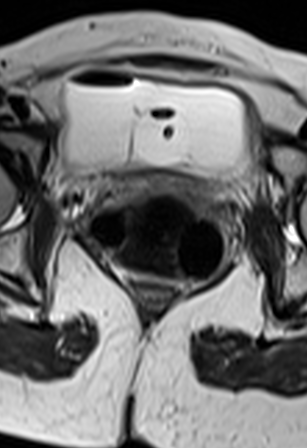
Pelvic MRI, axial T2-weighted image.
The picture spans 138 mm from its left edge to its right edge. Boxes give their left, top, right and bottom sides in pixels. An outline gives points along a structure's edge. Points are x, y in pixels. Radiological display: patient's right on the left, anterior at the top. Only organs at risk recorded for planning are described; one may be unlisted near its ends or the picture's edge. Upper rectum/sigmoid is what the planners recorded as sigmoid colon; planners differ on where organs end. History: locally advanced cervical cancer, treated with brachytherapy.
The urinary bladder is 90 x 52 mm in width and depth on this image. The urinary bladder and the rectum lie 49 mm apart at their closest.
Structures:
- Urinary bladder: box left=58, top=67, right=257, bottom=182
- Rectum: box left=133, top=281, right=171, bottom=310